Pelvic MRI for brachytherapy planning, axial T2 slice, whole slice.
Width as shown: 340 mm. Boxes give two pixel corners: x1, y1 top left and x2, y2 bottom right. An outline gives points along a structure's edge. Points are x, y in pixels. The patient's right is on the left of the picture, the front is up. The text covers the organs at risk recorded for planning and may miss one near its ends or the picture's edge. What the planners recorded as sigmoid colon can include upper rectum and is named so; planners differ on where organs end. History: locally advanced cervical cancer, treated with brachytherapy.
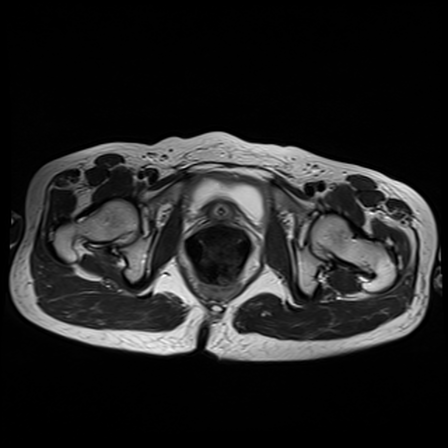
The slice passes about 1.5 cm caudal to the center of the femoral heads. Organs at risk on this image: the urinary bladder and the rectum. The urinary bladder is 6.1 x 3.9 cm in width and depth on this image. The rectum is 3.1 x 1.3 cm in width and depth here.
The urinary bladder occupies box x1=186 y1=174 x2=265 y2=224.
The rectum occupies box x1=197 y1=284 x2=237 y2=300.